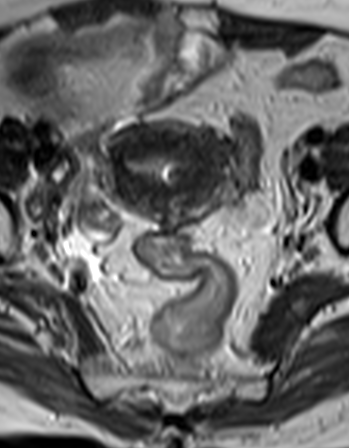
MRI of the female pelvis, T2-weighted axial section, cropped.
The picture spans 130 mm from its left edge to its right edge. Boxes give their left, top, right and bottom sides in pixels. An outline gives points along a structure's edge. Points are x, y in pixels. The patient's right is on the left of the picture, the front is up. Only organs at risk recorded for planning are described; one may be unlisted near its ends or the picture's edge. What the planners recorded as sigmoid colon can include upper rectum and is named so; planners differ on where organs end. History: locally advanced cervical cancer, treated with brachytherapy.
Organs at risk on this slice: the upper rectum/sigmoid. The upper rectum/sigmoid lies across the midline.
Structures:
- Upper rectum/sigmoid: box left=137, top=233, right=238, bottom=353